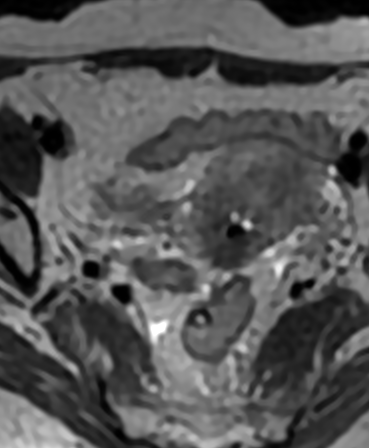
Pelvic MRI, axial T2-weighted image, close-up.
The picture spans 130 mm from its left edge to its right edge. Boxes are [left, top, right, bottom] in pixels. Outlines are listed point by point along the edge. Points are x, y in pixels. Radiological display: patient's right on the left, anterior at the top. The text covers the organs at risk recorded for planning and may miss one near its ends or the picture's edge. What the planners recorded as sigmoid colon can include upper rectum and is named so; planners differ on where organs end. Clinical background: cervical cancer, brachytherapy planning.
This slice includes the upper rectum/sigmoid colon. The upper rectum/sigmoid colon appears as two separate parts on this slice.
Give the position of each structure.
The upper rectum/sigmoid colon (part 1) is seen at outline 138,254 170,258 194,268 192,290 174,292 150,286 132,268 132,260.
The upper rectum/sigmoid colon (part 2) occupies outline 238,276 248,278 252,292 252,310 244,326 214,358 190,356 182,344 182,330 190,314 206,304 218,286.